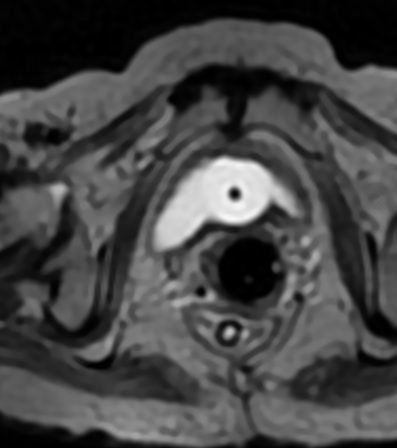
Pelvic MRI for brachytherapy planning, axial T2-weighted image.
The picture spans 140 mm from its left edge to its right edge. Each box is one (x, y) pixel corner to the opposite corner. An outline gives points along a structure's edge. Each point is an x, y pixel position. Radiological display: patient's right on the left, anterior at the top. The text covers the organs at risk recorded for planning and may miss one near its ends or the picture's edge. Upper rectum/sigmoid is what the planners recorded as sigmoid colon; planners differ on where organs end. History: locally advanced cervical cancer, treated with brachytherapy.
This slice includes the bladder and the rectum. The rectum is 34 x 22 mm in width and depth here.
The bladder is seen at box (151, 149) to (306, 251).
The rectum is seen at box (185, 302) to (280, 362).